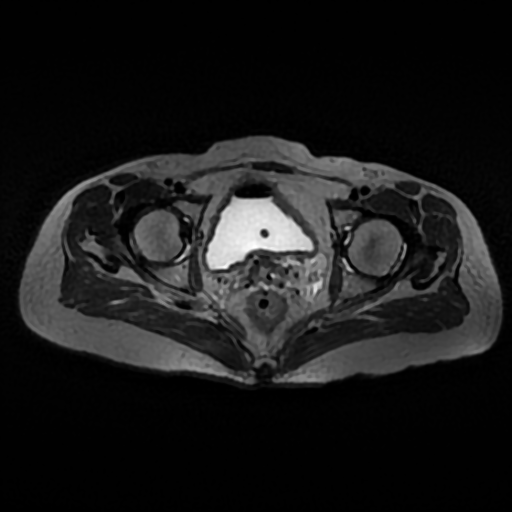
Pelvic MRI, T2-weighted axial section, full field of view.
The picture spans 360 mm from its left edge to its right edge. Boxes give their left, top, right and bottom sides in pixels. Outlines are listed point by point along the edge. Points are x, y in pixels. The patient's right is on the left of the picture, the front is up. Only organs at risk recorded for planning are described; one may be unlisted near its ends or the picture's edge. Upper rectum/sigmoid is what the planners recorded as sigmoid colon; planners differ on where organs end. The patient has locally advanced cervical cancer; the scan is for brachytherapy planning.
Level: about 0.5 cm above the center of the femoral heads. Organs at risk on this image: the bladder, the rectum and both femoral heads. The bladder measures 8.2 x 7.0 cm (width x depth). A gap of 22 mm separates the bladder from the rectum on this image.
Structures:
- Bladder: outline (250, 173) (277, 184) (311, 228) (318, 249) (311, 255) (259, 250) (223, 272) (209, 271) (203, 263) (203, 250) (210, 217) (233, 183)
- Rectum: outline (258, 288) (274, 289) (287, 300) (284, 319) (269, 329) (260, 328) (246, 312) (246, 301)
- Right femoral head: outline (159, 209) (171, 213) (178, 224) (182, 249) (170, 261) (158, 261) (146, 257) (141, 252) (135, 238) (138, 222) (147, 214)
- Left femoral head: outline (373, 219) (391, 223) (401, 235) (400, 249) (390, 268) (381, 275) (357, 270) (349, 258) (355, 230) (361, 223)